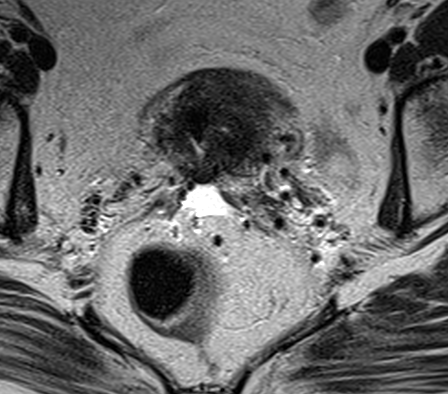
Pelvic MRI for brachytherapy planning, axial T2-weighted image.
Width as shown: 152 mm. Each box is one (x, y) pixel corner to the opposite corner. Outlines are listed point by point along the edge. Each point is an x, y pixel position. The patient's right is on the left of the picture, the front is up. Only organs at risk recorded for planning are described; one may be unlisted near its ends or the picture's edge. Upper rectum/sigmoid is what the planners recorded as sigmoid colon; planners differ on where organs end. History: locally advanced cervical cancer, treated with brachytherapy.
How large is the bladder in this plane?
The bladder is 1.5 x 2.1 cm in width and depth on this image.
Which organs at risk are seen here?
Organs at risk on this slice: the bladder and the rectum.
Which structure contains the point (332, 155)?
Bladder.
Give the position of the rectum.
Outline 151,241 175,241 201,251 218,271 218,302 203,335 194,343 162,337 131,309 129,262 138,247.
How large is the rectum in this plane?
The rectum is 3.1 x 3.5 cm in width and depth here.